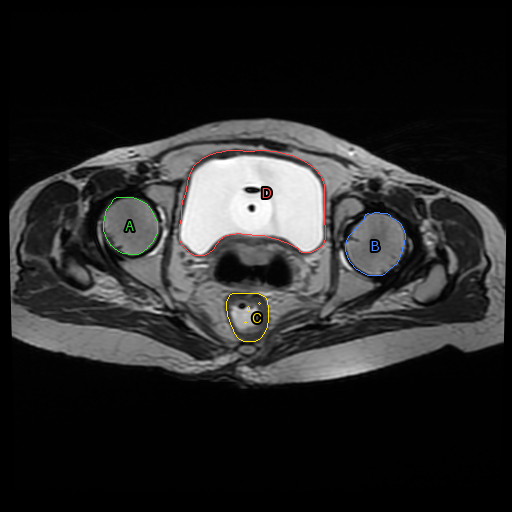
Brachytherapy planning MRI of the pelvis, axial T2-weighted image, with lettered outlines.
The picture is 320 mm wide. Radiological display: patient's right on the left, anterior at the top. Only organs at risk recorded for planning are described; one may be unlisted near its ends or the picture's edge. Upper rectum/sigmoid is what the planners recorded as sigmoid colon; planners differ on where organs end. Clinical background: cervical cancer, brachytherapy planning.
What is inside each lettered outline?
A: right femoral head
B: left femoral head
C: rectum
D: bladder
The slice passes near the center of the femoral heads. The bladder is 92 x 66 mm in width and depth on this image. The rectum measures 27 x 31 mm (width x depth). In this plane the right femoral head is 39 mm across and the left 41 mm.